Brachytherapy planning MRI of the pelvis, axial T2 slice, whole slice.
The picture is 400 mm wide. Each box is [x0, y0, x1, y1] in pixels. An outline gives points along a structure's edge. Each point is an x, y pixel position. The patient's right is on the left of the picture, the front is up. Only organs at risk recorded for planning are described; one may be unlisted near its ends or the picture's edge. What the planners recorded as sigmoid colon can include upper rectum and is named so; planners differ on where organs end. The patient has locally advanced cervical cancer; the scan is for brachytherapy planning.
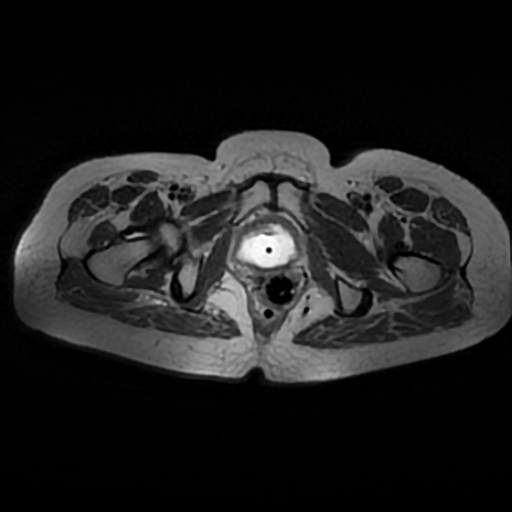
Level: about 3 cm caudal to the center of the femoral heads. This slice includes the urinary bladder and the rectum. The urinary bladder is 57 x 44 mm in width and depth on this image.
The urinary bladder is seen at outline 262,215 280,216 298,231 303,252 283,268 260,270 231,261 232,248 240,231.
Rectum: outline 256,292 259,292 280,310 277,317 268,326 264,326 261,323 252,305 252,296.